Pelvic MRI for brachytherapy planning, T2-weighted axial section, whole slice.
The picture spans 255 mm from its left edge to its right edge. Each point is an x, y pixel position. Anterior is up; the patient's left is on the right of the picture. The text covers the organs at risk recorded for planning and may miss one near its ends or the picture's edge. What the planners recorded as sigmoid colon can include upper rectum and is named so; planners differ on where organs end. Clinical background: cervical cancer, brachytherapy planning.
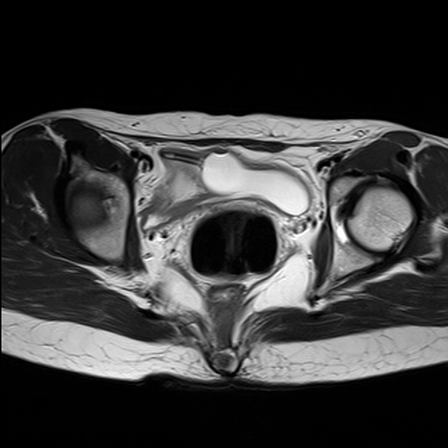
Level: about 1 cm cranial to the center of the femoral heads. The rectum is 22 x 37 mm in width and depth here.
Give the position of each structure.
The urinary bladder lies at (224, 171).
The rectum is seen at (226, 301).
The right femoral head is seen at (87, 209).
Left femoral head: (380, 217).